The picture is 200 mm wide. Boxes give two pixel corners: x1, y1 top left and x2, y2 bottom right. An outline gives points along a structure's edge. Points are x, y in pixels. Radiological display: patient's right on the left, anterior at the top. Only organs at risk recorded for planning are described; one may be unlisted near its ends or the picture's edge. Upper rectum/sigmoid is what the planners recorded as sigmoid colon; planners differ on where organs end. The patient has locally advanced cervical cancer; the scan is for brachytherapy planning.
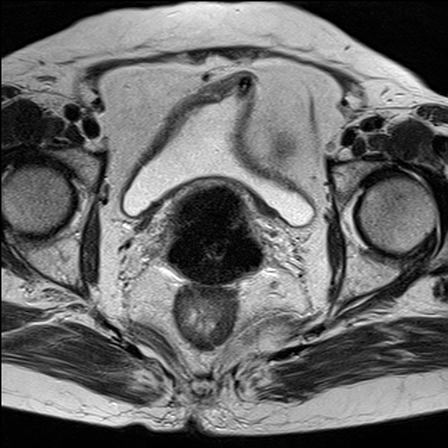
Pelvic MRI, T2-weighted axial section, full field of view.
Level: near the center of the femoral heads. The urinary bladder is 8.8 x 6.9 cm in width and depth on this image. The urinary bladder and the rectum lie 37 mm apart at their closest. On this section the femoral heads are 3.4 cm (right) and 3.7 cm (left) across.
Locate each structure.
The urinary bladder lies at outline 230,72 249,72 255,80 242,146 262,167 289,178 311,196 311,219 293,226 249,185 217,175 195,177 147,212 136,217 126,214 119,206 121,193 168,111.
The rectum lies at box x1=174 y1=284 x2=243 y2=349.
The right femoral head lies at box x1=0 y1=165 x2=70 y2=233.
The left femoral head is seen at box x1=358 y1=179 x2=434 y2=252.